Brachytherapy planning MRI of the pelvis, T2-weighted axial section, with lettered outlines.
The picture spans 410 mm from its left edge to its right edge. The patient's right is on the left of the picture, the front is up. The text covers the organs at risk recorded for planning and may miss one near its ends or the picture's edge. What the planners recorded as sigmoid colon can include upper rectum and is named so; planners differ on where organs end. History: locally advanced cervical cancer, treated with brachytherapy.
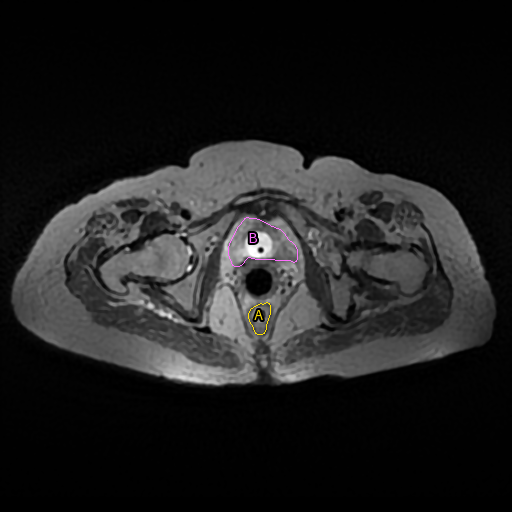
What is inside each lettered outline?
A: rectum
B: bladder
The slice passes about 1.5 cm caudal to the center of the femoral heads. The bladder measures 5.6 x 4.0 cm (width x depth).